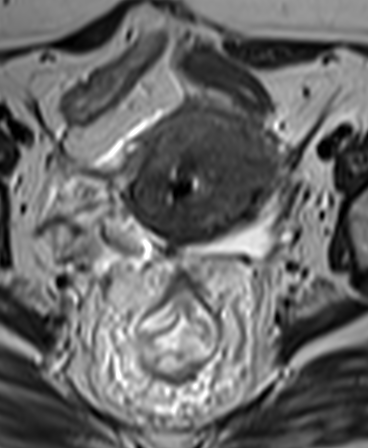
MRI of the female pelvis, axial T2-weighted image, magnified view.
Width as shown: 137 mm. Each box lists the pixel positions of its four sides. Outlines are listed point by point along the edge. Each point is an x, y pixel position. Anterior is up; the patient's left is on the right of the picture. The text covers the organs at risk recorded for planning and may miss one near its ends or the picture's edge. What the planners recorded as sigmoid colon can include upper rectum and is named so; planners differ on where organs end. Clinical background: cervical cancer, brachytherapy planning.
Organs at risk on this image: the urinary bladder and the rectum.
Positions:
- Urinary bladder: outline (188, 36) (206, 40) (220, 54) (227, 54) (248, 68) (258, 79) (273, 103) (265, 110) (255, 110) (223, 89) (216, 89) (206, 82) (195, 82) (177, 65) (177, 47)
- Rectum: box left=137, top=271, right=221, bottom=379